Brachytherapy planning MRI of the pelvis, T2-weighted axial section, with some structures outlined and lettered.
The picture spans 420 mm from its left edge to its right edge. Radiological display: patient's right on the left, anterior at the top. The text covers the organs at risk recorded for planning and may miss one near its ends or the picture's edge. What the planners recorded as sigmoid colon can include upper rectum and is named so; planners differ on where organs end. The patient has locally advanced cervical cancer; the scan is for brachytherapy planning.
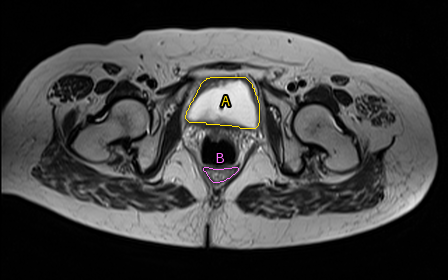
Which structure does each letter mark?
A: bladder
B: rectum
The slice passes about 1.5 cm below the center of the femoral heads. The rectum measures 34 x 16 mm (width x depth). The bladder and the rectum lie 37 mm apart at their closest.